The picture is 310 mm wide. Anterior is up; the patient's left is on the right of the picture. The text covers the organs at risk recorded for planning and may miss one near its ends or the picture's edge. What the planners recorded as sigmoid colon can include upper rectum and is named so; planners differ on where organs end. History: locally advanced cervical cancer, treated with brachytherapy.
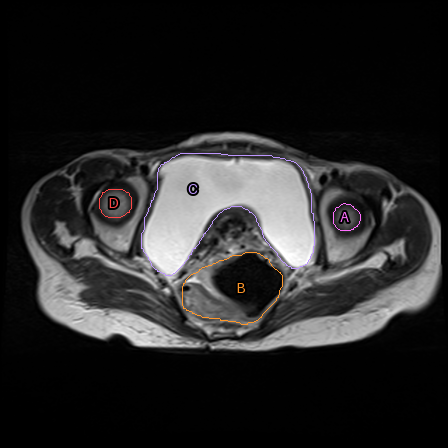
Pelvic MRI, axial T2-weighted image, with lettered outlines.
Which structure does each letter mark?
A: left femoral head
B: rectum
C: bladder
D: right femoral head
This image is taken about 2 cm cranial to the center of the femoral heads. The bladder is 12.0 x 8.5 cm in width and depth on this image.